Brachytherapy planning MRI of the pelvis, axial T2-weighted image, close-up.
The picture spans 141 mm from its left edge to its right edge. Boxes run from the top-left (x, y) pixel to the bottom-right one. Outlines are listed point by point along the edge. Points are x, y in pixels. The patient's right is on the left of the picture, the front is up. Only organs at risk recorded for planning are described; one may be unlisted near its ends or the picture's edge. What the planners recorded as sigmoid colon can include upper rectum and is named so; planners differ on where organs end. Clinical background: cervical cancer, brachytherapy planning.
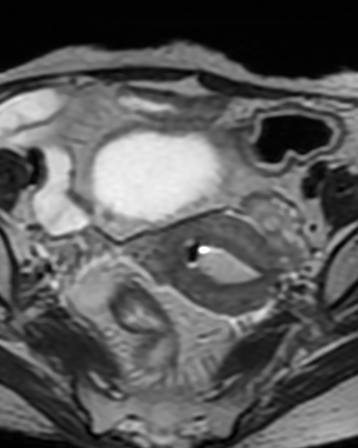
The bladder is 56 x 39 mm in width and depth on this image. The upper rectum/sigmoid colon is seen to the patient's right of the midline.
The bladder is seen at box (89, 121) to (232, 219).
The upper rectum/sigmoid colon lies at box (110, 283) to (177, 372).